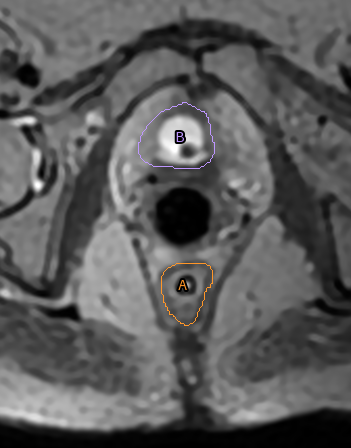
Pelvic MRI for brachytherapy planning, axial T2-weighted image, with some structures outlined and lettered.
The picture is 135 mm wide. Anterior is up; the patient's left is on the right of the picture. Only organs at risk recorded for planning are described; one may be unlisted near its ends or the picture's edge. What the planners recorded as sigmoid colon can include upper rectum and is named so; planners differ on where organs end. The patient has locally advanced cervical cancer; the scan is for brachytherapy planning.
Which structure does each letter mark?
A: rectum
B: bladder
The rectum measures 20 x 24 mm (width x depth). A gap of 37 mm separates the bladder from the rectum on this image.